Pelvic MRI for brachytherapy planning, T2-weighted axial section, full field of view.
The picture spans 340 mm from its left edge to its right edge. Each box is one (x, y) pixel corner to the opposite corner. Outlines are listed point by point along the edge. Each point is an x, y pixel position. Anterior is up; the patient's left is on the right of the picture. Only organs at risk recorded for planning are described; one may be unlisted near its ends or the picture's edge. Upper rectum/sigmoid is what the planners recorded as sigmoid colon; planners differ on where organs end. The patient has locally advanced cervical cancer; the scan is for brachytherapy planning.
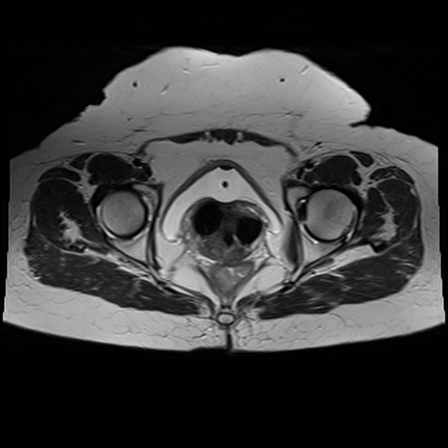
The slice passes about 1 cm cranial to the center of the femoral heads. The rectum measures 32 x 24 mm (width x depth). The urinary bladder and the rectum lie 29 mm apart at their closest.
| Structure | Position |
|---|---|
| urinary bladder | outline 209,160 235,161 247,171 282,221 282,227 277,233 270,230 266,216 255,203 240,199 223,202 206,196 198,199 189,207 184,216 179,234 174,241 167,241 160,234 161,213 170,196 195,170 |
| rectum | box (210, 262) to (251, 293) |
| right femoral head | box (101, 192) to (142, 233) |
| left femoral head | box (307, 189) to (355, 237) |